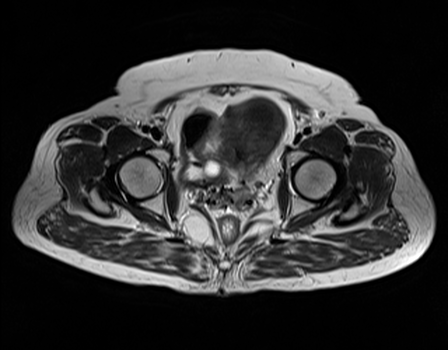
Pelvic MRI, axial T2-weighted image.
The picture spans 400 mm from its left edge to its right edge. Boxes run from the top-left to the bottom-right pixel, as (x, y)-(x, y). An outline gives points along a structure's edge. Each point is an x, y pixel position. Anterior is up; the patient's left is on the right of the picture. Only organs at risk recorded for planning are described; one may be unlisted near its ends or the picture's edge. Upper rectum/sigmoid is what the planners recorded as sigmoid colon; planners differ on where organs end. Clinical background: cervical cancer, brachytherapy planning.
The slice passes near the widest part of the femoral heads. Organs at risk on this slice: the urinary bladder, the rectum and both femoral heads. The rectum measures 2.1 x 2.6 cm (width x depth).
[{"name": "urinary bladder", "at": "outline (198, 108) (205, 108) (219, 115) (217, 123) (206, 142) (206, 153) (216, 157) (223, 164) (223, 170) (205, 188) (182, 184) (177, 178) (184, 163) (179, 151) (179, 128)"}, {"name": "rectum", "at": "outline (227, 216) (234, 216) (240, 221) (237, 237) (231, 244) (223, 240) (217, 224) (220, 217)"}, {"name": "right femoral head", "at": "outline (135, 156) (151, 160) (163, 174) (163, 184) (153, 195) (133, 196) (119, 178) (121, 168)"}, {"name": "left femoral head", "at": "outline (307, 160) (325, 161) (336, 174) (333, 185) (322, 198) (308, 198) (296, 188) (296, 174)"}]